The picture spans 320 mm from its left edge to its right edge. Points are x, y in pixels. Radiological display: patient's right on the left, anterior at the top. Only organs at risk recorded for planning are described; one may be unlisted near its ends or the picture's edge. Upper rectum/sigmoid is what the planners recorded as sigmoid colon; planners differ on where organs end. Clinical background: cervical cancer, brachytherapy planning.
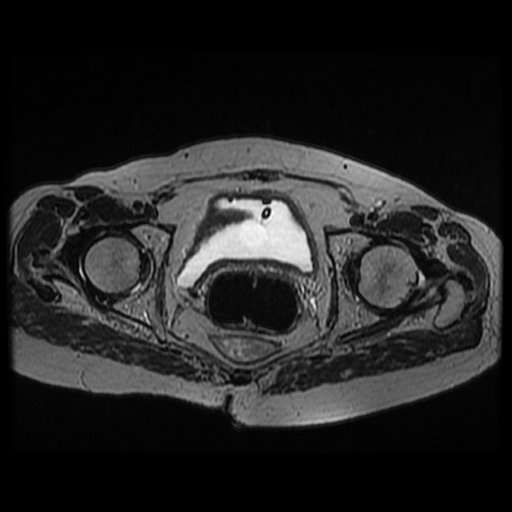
MRI of the female pelvis, axial T2 slice, full field of view.
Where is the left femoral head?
(388, 273).
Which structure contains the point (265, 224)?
Urinary bladder.
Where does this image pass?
The slice passes near the widest part of the femoral heads.
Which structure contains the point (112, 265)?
Right femoral head.
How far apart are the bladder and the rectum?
A gap of 30 mm separates the urinary bladder from the rectum on this image.
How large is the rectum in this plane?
The rectum is 45 x 19 mm in width and depth here.